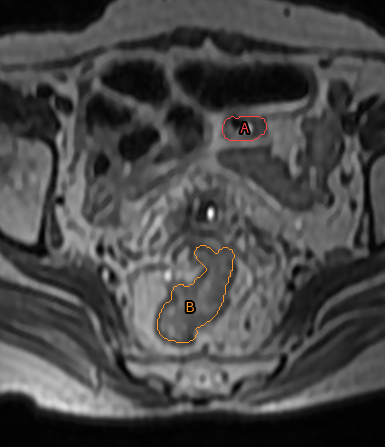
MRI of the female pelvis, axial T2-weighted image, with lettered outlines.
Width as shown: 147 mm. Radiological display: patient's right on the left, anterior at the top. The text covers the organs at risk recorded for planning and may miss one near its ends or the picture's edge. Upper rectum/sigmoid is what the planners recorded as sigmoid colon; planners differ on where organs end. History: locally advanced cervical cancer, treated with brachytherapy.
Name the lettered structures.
A: bladder
B: upper rectum/sigmoid
The bladder measures 17 x 9 mm (width x depth). The upper rectum/sigmoid is seen across the midline.